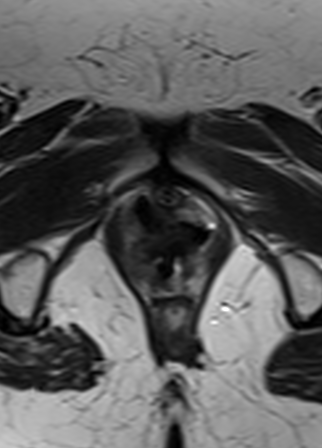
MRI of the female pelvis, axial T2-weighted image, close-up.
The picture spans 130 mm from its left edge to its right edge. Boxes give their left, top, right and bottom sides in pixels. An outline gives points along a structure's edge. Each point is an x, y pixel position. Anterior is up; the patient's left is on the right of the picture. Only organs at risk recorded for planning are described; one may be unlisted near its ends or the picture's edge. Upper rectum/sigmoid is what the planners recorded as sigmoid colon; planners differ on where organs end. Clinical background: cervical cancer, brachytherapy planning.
The rectum measures 1.4 x 1.4 cm (width x depth).
[{"name": "rectum", "at": "outline (164, 301) (185, 301) (190, 306) (190, 319) (180, 333) (172, 333) (164, 325) (159, 312)"}]